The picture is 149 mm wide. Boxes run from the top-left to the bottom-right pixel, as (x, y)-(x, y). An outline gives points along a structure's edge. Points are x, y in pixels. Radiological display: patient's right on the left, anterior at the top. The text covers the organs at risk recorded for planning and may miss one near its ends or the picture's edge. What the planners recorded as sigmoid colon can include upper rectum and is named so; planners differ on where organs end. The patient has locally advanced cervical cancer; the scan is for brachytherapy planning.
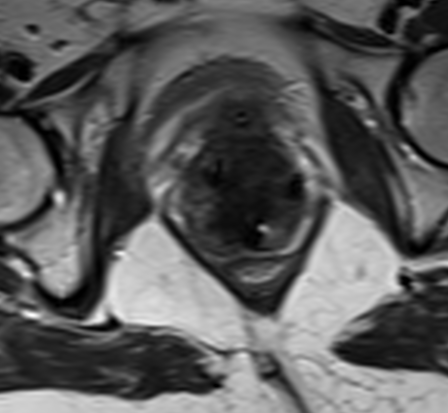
Pelvic MRI, axial T2-weighted image.
The urinary bladder is 44 x 32 mm in width and depth on this image. The rectum is 24 x 16 mm in width and depth here.
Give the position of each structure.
The urinary bladder is seen at outline (212, 63) (262, 66) (274, 88) (265, 97) (212, 110) (166, 153) (147, 153) (147, 122) (166, 85).
The rectum is seen at outline (231, 259) (246, 259) (256, 268) (271, 259) (280, 259) (287, 262) (290, 274) (271, 302) (252, 305) (221, 274) (225, 262).